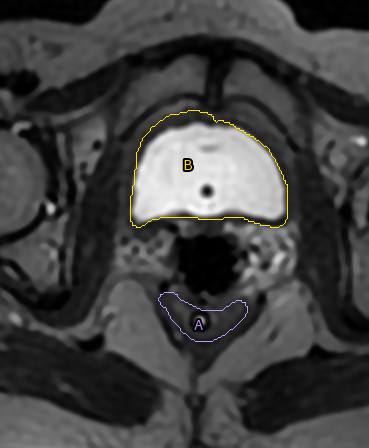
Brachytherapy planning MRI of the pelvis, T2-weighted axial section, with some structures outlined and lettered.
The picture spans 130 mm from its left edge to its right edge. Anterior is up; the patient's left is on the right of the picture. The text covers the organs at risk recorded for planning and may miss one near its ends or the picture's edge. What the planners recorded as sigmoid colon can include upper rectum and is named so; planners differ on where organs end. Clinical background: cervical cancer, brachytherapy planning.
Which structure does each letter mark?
A: rectum
B: urinary bladder
The urinary bladder is 56 x 41 mm in width and depth on this image.